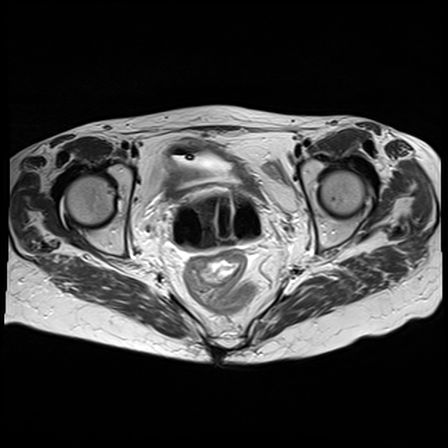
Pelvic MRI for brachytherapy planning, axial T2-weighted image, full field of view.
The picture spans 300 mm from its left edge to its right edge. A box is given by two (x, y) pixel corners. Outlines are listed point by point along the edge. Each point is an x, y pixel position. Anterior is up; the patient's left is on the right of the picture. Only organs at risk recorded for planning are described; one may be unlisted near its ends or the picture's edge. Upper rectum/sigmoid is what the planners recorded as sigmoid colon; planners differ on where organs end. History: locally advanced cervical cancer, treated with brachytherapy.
Level: about 1.5 cm cranial to the center of the femoral heads. Organs at risk on this image: the urinary bladder, the rectum and both femoral heads. The urinary bladder and the rectum lie 37 mm apart at their closest.
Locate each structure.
The urinary bladder is seen at outline (178, 140) (207, 140) (217, 144) (256, 179) (255, 185) (263, 198) (259, 200) (230, 184) (200, 185) (184, 191) (175, 199) (168, 198) (164, 191) (168, 174) (160, 158) (160, 147).
The rectum is seen at outline (227, 251) (237, 251) (245, 256) (242, 273) (230, 287) (235, 289) (252, 279) (256, 283) (256, 293) (240, 311) (219, 314) (203, 307) (184, 289) (182, 276) (192, 256) (212, 256).
Right femoral head: outline (83, 177) (101, 179) (114, 192) (111, 214) (97, 226) (79, 223) (67, 207) (67, 192).
The left femoral head lies at outline (339, 171) (354, 174) (363, 185) (361, 202) (353, 212) (336, 212) (322, 198) (325, 179).